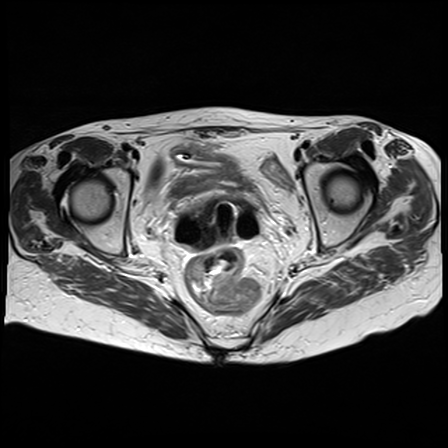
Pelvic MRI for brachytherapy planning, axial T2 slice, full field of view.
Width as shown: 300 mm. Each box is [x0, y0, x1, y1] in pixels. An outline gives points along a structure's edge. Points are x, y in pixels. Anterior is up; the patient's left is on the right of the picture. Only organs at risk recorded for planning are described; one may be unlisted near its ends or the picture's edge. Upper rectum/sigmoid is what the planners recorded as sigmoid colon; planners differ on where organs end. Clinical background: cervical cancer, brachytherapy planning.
This image is taken about 2 cm cranial to the center of the femoral heads. The urinary bladder measures 59 x 38 mm (width x depth). The rectum is 52 x 47 mm in width and depth here.
[{"name": "urinary bladder", "at": "outline 174,146 191,146 207,153 226,156 255,182 256,192 251,195 247,191 237,188 220,188 181,200 174,200 170,195 170,188 178,179 189,175 212,174 219,170 188,168 178,164 170,156 170,150"}, {"name": "rectum", "at": "outline 220,248 235,248 240,251 245,261 242,275 256,280 262,286 261,303 247,317 230,317 212,312 196,301 186,290 185,269 191,259 195,255"}, {"name": "right femoral head", "at": "outline 86,179 100,184 108,195 108,206 100,219 84,219 73,212 73,189"}, {"name": "left femoral head", "at": "outline 331,175 345,175 356,184 356,199 350,205 338,206 329,200 328,178"}]